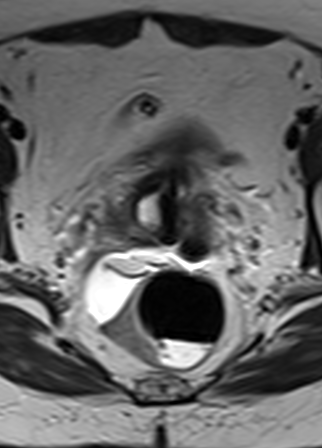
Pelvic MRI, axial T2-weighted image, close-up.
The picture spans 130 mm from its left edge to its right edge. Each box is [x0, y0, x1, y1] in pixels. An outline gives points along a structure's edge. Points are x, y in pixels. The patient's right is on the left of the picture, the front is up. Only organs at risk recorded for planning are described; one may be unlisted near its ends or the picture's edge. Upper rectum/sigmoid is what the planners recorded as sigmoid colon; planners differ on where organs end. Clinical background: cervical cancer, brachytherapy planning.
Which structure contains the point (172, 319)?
Rectum.
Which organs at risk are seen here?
Organs at risk on this image: the urinary bladder and the rectum.
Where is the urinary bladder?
Box [116, 92, 162, 128].
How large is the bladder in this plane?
The urinary bladder is 1.9 x 1.5 cm in width and depth on this image.
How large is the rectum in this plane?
The rectum measures 5.1 x 4.1 cm (width x depth).